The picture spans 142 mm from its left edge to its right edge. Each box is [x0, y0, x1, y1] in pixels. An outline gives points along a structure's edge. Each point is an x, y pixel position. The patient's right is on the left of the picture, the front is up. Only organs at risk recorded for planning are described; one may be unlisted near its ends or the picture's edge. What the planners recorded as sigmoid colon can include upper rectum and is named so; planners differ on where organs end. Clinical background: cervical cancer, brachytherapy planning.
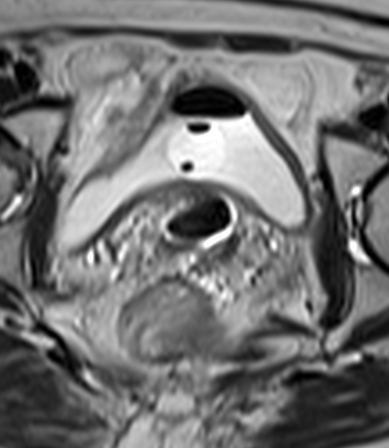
MRI of the female pelvis, T2-weighted axial section, close-up.
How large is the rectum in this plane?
The rectum is 3.4 x 3.1 cm in width and depth here.
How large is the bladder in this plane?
The bladder is 9.3 x 6.4 cm in width and depth on this image.
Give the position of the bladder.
Outline 206,80 235,84 267,113 310,192 310,210 296,224 285,224 235,188 170,181 123,199 66,253 59,245 59,224 70,202 98,174 134,156 174,105.
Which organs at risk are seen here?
Organs at risk on this image: the bladder and the rectum.
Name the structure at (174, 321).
Rectum.